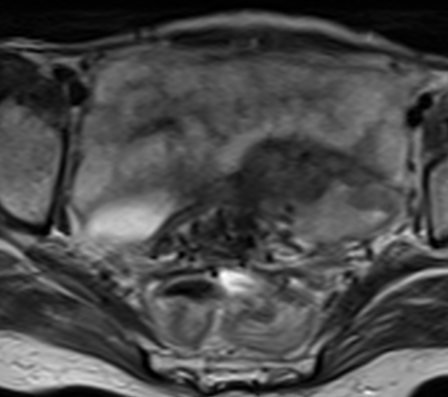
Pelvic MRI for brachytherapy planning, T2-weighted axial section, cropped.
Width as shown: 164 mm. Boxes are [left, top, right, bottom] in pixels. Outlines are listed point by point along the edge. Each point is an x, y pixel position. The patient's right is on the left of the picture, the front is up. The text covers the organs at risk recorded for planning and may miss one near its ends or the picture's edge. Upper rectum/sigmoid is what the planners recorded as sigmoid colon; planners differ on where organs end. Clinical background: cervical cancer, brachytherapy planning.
The bladder is 39 x 23 mm in width and depth on this image. The upper rectum/sigmoid colon is seen across the midline.
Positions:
- Bladder: outline 144,183 159,183 188,199 141,244 93,239 85,228 91,207 112,194
- Upper rectum/sigmoid colon: outline 204,270 252,270 297,294 307,307 305,336 286,350 247,347 228,339 218,323 191,344 162,336 141,307 144,278